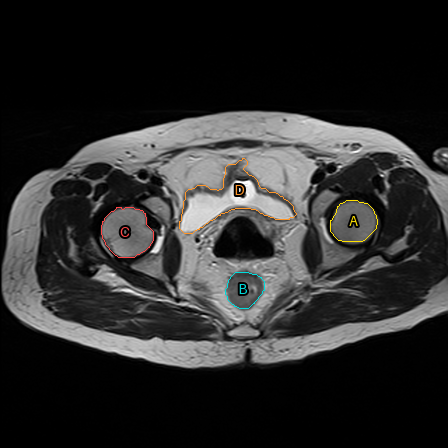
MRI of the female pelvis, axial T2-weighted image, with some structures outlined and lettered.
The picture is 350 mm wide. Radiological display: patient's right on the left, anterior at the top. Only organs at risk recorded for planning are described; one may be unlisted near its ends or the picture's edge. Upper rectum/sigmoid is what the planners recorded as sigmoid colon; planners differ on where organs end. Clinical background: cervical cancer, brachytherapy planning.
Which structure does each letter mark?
A: left femoral head
B: rectum
C: right femoral head
D: bladder
This image is taken about 1 cm above the center of the femoral heads.